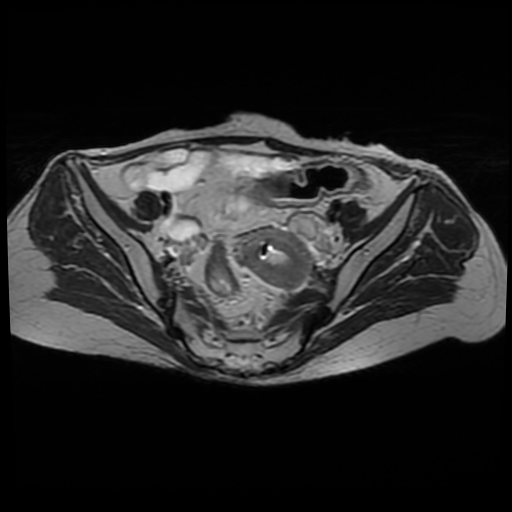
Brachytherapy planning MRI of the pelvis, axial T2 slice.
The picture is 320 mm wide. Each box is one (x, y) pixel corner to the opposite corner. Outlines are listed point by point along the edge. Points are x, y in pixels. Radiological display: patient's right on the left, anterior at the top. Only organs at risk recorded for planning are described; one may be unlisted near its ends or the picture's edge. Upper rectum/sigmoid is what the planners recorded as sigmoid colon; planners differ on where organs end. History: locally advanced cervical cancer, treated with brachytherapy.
Level: about 5 cm cranial to the center of the femoral heads. Organs at risk on this image: the bladder and the upper rectum/sigmoid. The bladder is 2.7 x 1.9 cm in width and depth on this image. The upper rectum/sigmoid is seen to the patient's right of the midline.
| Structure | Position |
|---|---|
| bladder | outline 219,190 227,190 235,193 246,193 250,198 249,207 244,213 234,219 222,219 215,217 208,209 208,200 |
| upper rectum/sigmoid | outline 218,240 222,241 222,245 225,248 225,257 229,271 238,282 237,290 229,296 215,294 205,276 205,267 210,249 |